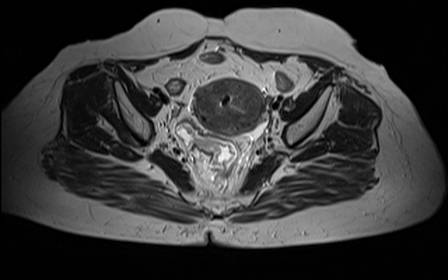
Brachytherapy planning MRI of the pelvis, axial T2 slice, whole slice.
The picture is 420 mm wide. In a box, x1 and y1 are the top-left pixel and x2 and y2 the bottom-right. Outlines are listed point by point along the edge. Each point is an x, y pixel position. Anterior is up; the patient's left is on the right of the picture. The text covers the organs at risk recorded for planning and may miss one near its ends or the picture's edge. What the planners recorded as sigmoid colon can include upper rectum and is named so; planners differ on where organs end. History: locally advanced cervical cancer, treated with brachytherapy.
Level: about 4.5 cm above the center of the femoral heads. Organs at risk on this image: the upper rectum/sigmoid. The upper rectum/sigmoid is seen across the midline.
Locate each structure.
The upper rectum/sigmoid is seen at outline 185,119 189,119 202,132 227,140 238,147 237,157 228,171 226,188 223,191 214,186 216,172 209,167 210,154 189,149 177,137 177,125.